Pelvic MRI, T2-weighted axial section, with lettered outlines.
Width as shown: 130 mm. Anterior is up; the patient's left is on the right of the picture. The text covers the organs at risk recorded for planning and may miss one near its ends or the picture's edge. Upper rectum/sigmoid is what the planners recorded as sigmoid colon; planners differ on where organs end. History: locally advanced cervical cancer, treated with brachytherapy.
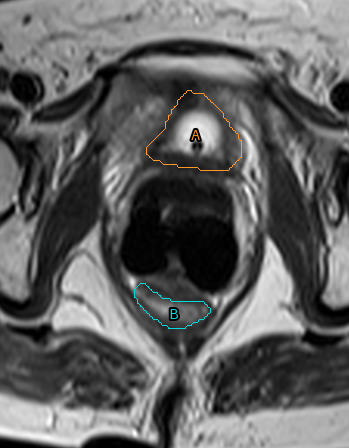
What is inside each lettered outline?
A: bladder
B: rectum
The bladder is 36 x 30 mm in width and depth on this image. The rectum is 29 x 17 mm in width and depth here.